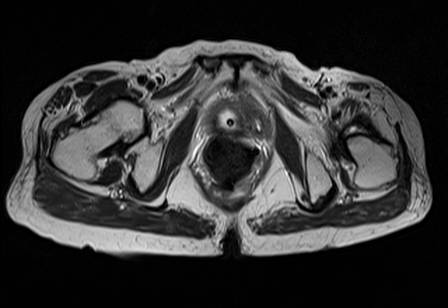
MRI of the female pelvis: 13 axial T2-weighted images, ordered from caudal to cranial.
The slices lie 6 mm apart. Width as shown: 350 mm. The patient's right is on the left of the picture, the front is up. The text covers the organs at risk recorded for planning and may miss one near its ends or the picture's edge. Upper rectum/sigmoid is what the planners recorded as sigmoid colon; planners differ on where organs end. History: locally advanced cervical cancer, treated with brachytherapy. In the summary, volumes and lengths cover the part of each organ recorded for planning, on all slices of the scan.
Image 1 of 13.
This image is taken about 2 cm below the center of the femoral heads. Organs at risk on this image: the urinary bladder and the rectum.
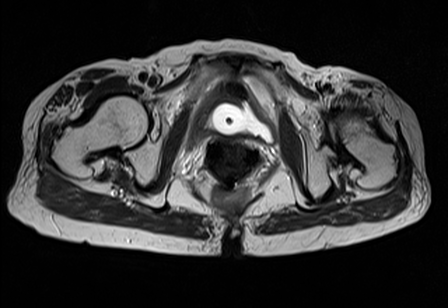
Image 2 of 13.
This image is taken about 1.5 cm below the center of the femoral heads. This slice includes the urinary bladder and the rectum.
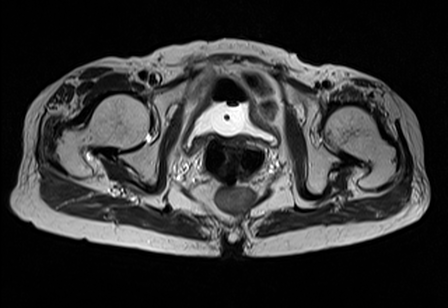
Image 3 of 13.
Level: about 1 cm below the center of the femoral heads. Organs at risk on this image: the urinary bladder and the rectum. The urinary bladder and the rectum lie 36 mm apart at their closest.
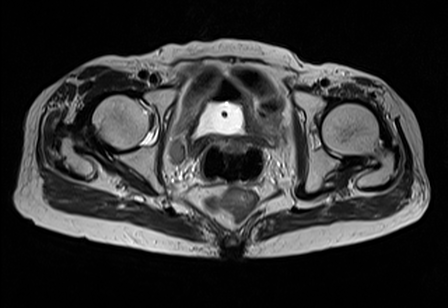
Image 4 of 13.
Level: near the center of the femoral heads. This slice includes the urinary bladder, the rectum and the right femoral head. A gap of 32 mm separates the urinary bladder from the rectum on this image.
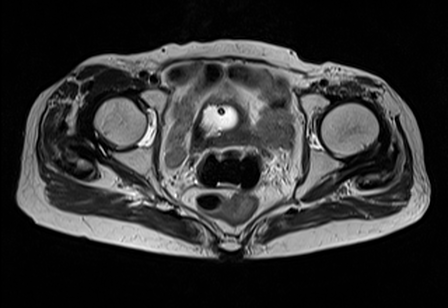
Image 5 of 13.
The slice passes near the widest part of the femoral heads. Organs at risk on this image: the urinary bladder, the rectum and both femoral heads.
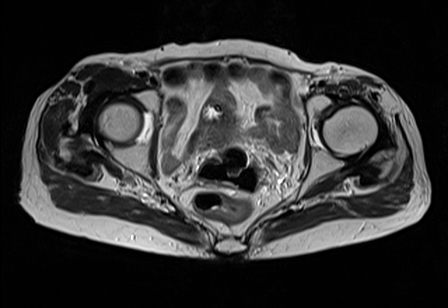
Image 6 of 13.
Level: about 1 cm cranial to the center of the femoral heads. Organs at risk on this slice: the urinary bladder, the rectum and both femoral heads.
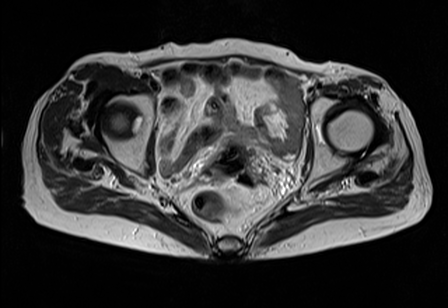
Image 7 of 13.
This image is taken about 1.5 cm above the center of the femoral heads. Organs at risk on this slice: the urinary bladder, the rectum and both femoral heads.
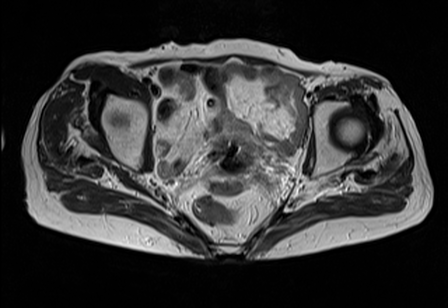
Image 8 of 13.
This image is taken about 2 cm above the center of the femoral heads. Organs at risk on this image: the urinary bladder, the rectum and the left femoral head.
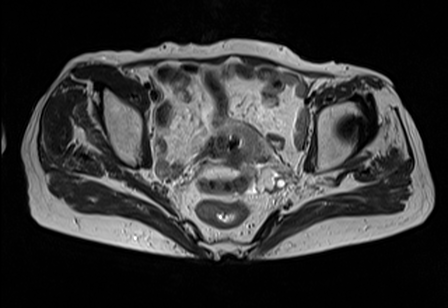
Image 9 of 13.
Level: about 2.5 cm cranial to the center of the femoral heads. Organs at risk on this slice: the rectum and the upper rectum/sigmoid. The upper rectum/sigmoid lies across the midline.
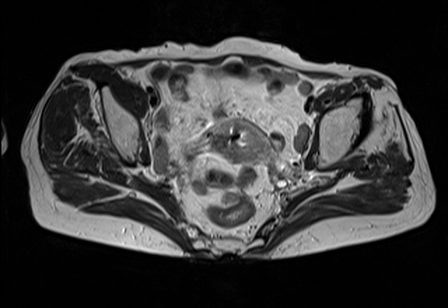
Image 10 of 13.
This image is taken about 3 cm above the center of the femoral heads. This slice includes the upper rectum/sigmoid. The upper rectum/sigmoid is seen across the midline.
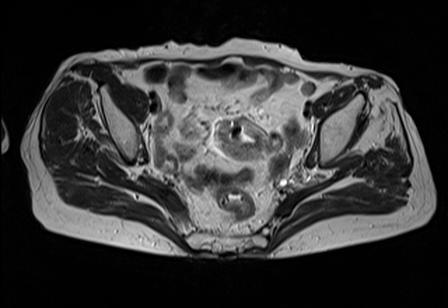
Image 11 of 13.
This image is taken about 4 cm cranial to the center of the femoral heads. This slice includes the upper rectum/sigmoid. The upper rectum/sigmoid is seen across the midline.
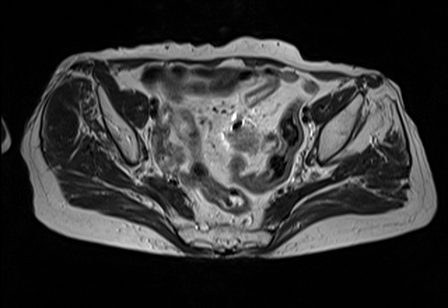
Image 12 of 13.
The slice passes about 4.5 cm above the center of the femoral heads. This slice includes the upper rectum/sigmoid. The upper rectum/sigmoid lies across the midline.
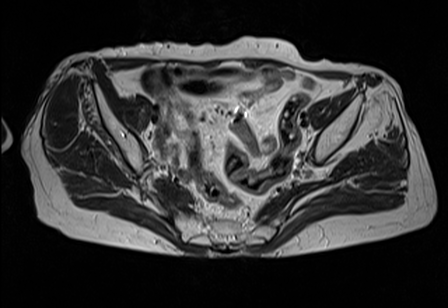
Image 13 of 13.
This image is taken about 5 cm above the center of the femoral heads. Organs at risk on this slice: the upper rectum/sigmoid. The upper rectum/sigmoid lies to the patient's right of the midline.
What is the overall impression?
The urinary bladder takes up about 65 mL and is 5.1 cm tall as recorded. The recorded part of the rectum is 5.4 cm tall, about 34 mL. Upper rectum/sigmoid, recorded part: about 30 mL over 3.0 cm in height. The rectum is deepest on image 4 (28 mm front to back). The femoral heads are widest near image 5.